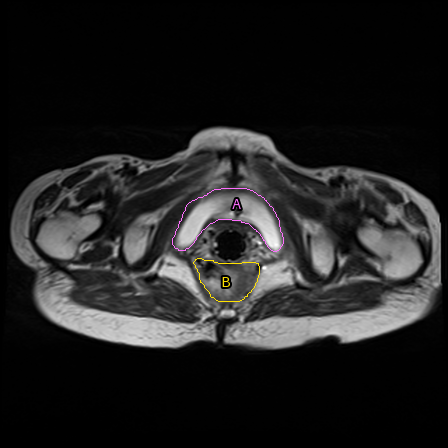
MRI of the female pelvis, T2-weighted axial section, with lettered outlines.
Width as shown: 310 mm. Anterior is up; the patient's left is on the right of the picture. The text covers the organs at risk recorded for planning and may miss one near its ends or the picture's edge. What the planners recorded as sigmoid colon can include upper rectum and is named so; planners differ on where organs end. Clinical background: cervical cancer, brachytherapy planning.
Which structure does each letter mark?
A: urinary bladder
B: rectum
The slice passes about 2 cm caudal to the center of the femoral heads.